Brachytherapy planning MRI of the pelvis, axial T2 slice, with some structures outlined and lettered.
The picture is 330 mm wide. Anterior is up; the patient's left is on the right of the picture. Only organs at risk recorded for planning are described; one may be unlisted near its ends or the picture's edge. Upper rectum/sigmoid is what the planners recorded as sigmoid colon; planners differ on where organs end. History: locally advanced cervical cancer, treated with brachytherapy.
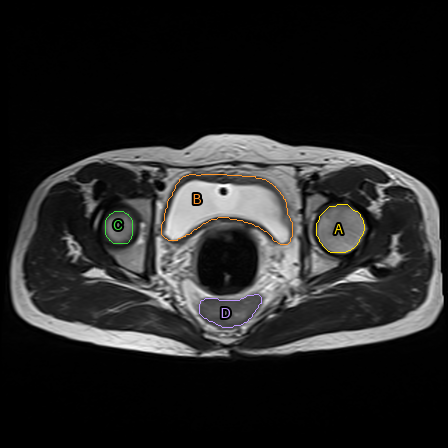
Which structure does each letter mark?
A: left femoral head
B: bladder
C: right femoral head
D: rectum
The slice passes about 1 cm above the center of the femoral heads. The bladder measures 97 x 53 mm (width x depth). The bladder and the rectum lie 41 mm apart at their closest.